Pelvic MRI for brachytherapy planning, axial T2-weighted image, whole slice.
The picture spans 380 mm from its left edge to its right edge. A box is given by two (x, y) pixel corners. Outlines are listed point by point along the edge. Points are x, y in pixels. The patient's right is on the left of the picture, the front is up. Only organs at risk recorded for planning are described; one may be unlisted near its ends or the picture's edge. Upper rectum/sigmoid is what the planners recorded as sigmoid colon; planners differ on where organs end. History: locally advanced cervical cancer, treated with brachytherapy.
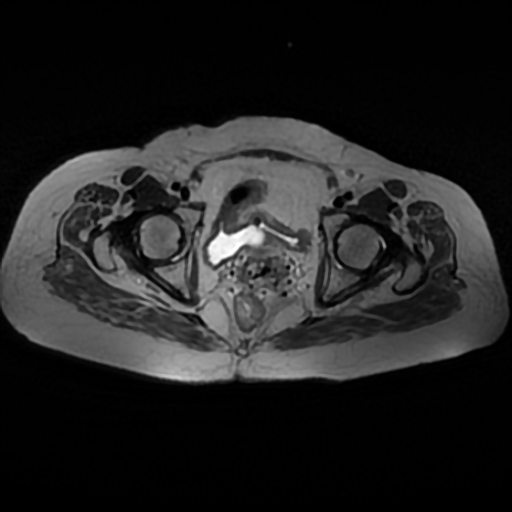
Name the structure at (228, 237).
Bladder.
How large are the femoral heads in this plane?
In this plane the right femoral head is 3.5 cm across and the left 3.4 cm.
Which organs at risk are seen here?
Organs at risk on this image: the bladder, the rectum and both femoral heads.
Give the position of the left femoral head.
Outline (355, 224) (366, 224) (376, 230) (378, 234) (378, 249) (369, 264) (364, 267) (354, 267) (347, 264) (338, 253) (338, 236) (342, 231).
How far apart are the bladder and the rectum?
A gap of 25 mm separates the bladder from the rectum on this image.
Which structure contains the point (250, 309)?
Rectum.